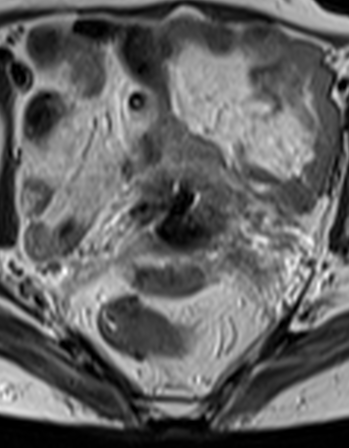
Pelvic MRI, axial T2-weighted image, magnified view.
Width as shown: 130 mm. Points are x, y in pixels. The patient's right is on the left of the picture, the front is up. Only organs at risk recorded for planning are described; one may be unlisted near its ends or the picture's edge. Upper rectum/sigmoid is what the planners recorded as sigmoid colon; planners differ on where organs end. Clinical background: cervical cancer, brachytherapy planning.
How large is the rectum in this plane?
The rectum is 3.3 x 2.4 cm in width and depth here.
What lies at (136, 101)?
Urinary bladder.
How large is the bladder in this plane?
The urinary bladder is 10 x 10 mm in width and depth on this image.
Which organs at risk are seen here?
Organs at risk on this image: the urinary bladder and the rectum.
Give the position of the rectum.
(130, 327).